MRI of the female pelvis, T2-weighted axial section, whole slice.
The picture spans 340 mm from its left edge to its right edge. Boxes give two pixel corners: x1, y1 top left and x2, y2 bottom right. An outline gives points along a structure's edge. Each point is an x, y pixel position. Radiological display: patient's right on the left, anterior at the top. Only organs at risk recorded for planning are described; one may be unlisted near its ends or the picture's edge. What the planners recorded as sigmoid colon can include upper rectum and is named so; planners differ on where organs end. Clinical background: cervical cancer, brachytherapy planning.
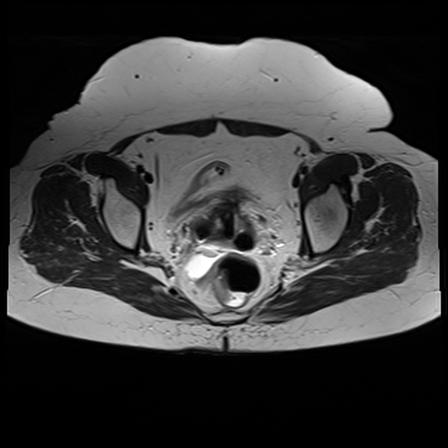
This image is taken about 3 cm above the center of the femoral heads. The bladder is 6.0 x 4.1 cm in width and depth on this image. The rectum measures 5.0 x 4.1 cm (width x depth).
The bladder occupies outline 214,161 224,163 228,170 207,179 189,196 188,200 191,202 210,196 219,189 235,186 247,191 249,196 245,200 214,202 189,209 181,214 175,214 172,209 179,202 186,185 203,168.
The rectum lies at box x1=196 y1=253 x2=261 y2=307.